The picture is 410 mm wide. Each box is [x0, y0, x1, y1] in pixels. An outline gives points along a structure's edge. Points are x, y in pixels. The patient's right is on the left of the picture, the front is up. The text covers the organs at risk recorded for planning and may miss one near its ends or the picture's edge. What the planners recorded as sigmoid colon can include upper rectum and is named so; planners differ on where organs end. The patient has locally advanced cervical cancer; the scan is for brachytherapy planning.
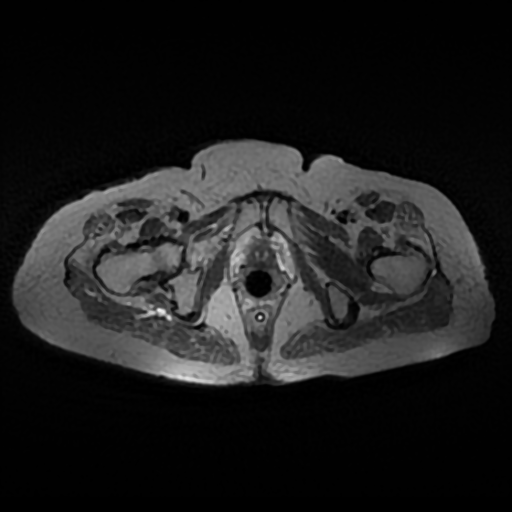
Pelvic MRI for brachytherapy planning, axial T2 slice, whole slice.
The slice passes about 2 cm caudal to the center of the femoral heads. Organs at risk on this slice: the rectum. The rectum measures 1.8 x 2.3 cm (width x depth).
The rectum lies at box [248, 306, 270, 334].